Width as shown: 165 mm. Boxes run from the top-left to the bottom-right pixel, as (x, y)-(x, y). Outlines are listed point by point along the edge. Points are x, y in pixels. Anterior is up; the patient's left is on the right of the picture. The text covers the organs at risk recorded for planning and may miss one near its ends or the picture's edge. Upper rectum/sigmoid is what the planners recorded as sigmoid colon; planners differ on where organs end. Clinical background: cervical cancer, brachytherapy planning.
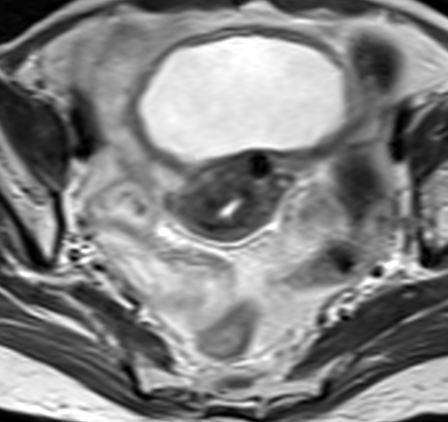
Pelvic MRI, axial T2-weighted image, magnified view.
The bladder measures 8.5 x 5.6 cm (width x depth). The upper rectum/sigmoid colon lies across the midline. The upper rectum/sigmoid colon lies 9 mm from the bladder.
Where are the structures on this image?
Bladder: box (131, 22)-(360, 172).
The upper rectum/sigmoid colon lies at outline (348, 163) (370, 163) (389, 191) (384, 238) (314, 308) (269, 342) (238, 353) (194, 342) (132, 266) (90, 227) (90, 205) (116, 185) (135, 183) (169, 241) (233, 266) (252, 264) (308, 216).